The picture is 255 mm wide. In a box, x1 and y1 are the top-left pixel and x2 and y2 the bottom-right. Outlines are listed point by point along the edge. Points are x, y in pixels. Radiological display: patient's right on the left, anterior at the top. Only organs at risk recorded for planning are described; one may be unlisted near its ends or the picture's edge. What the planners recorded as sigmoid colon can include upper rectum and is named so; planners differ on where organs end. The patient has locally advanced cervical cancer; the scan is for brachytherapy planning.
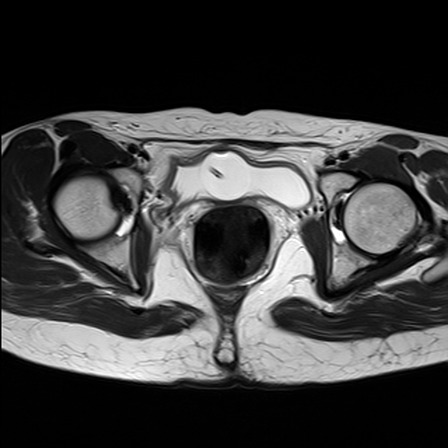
Pelvic MRI for brachytherapy planning, T2-weighted axial section.
This image is taken near the center of the femoral heads. This slice includes the bladder, the rectum and both femoral heads. The bladder is 88 x 41 mm in width and depth on this image. The rectum is 25 x 16 mm in width and depth here. On this section the femoral heads are 39 mm (right) and 42 mm (left) across.
[{"name": "bladder", "at": "outline 217,146 233,146 259,163 296,165 307,177 314,199 300,207 283,206 262,195 235,200 198,199 163,216 160,212 177,199 163,192 171,158 196,156"}, {"name": "rectum", "at": "outline 209,286 212,286 214,289 223,289 224,290 231,290 241,286 245,286 248,289 248,293 230,312 223,312 206,293 206,289"}, {"name": "right femoral head", "at": "outline 88,175 95,175 105,182 109,200 116,212 116,221 100,238 76,238 66,233 56,221 53,200 58,191 69,179"}, {"name": "left femoral head", "at": "outline 373,184 401,189 415,206 415,221 406,240 389,251 363,249 350,238 345,226 347,199 357,189"}]